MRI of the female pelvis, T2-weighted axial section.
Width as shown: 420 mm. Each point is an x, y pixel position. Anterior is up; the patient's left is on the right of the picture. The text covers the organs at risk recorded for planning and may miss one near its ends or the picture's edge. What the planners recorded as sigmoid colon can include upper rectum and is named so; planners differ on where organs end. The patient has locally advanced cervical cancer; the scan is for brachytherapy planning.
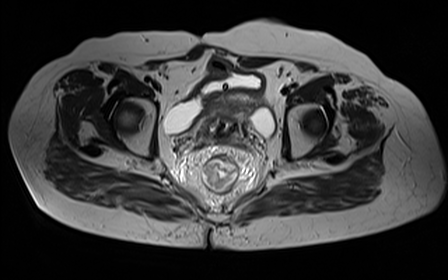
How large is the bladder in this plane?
The bladder is 97 x 75 mm in width and depth on this image.
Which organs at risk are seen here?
Organs at risk on this slice: the bladder, the rectum and the right femoral head.
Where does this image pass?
This image is taken about 1.5 cm above the center of the femoral heads.
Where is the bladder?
(221, 76).
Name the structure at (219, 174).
Rectum.
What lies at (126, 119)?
Right femoral head.